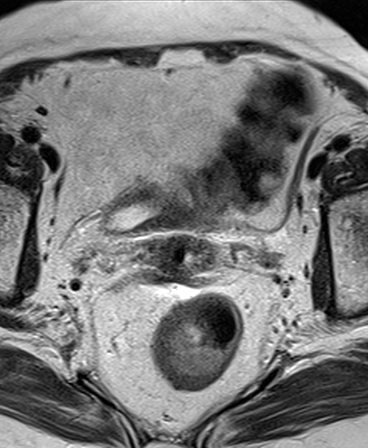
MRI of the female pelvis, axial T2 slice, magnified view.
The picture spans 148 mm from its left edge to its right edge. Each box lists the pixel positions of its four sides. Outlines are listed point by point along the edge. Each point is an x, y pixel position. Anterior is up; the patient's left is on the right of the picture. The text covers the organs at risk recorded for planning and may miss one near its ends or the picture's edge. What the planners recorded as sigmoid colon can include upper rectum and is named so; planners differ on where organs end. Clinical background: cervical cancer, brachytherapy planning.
Organs at risk on this image: the urinary bladder and the rectum. The urinary bladder is 38 x 21 mm in width and depth on this image. The rectum measures 37 x 41 mm (width x depth).
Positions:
- Urinary bladder: box left=104, top=183, right=196, bottom=235
- Rectum: box left=152, top=291, right=243, bottom=391